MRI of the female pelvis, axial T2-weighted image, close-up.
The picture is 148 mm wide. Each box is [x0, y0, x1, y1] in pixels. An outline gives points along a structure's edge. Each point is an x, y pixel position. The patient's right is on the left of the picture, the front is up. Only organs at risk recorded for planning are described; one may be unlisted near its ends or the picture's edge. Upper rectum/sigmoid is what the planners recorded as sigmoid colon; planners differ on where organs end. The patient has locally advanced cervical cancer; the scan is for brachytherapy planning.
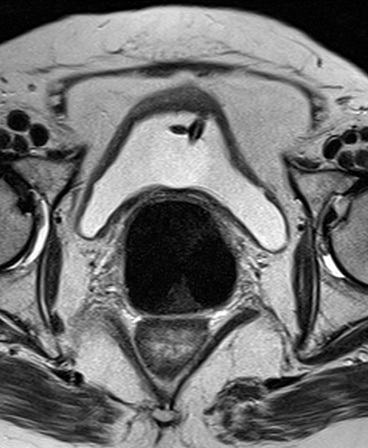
This slice includes the urinary bladder and the rectum. The urinary bladder is 8.7 x 6.8 cm in width and depth on this image. The rectum is 3.1 x 2.4 cm in width and depth here.
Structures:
- Urinary bladder: outline 182,84 196,86 220,106 235,146 283,204 289,233 282,249 266,247 232,210 206,193 168,187 136,193 98,237 84,238 78,232 75,221 87,185 118,125 140,100
- Rectum: outline 148,317 210,319 212,325 204,344 181,373 162,377 145,363 136,342 136,328